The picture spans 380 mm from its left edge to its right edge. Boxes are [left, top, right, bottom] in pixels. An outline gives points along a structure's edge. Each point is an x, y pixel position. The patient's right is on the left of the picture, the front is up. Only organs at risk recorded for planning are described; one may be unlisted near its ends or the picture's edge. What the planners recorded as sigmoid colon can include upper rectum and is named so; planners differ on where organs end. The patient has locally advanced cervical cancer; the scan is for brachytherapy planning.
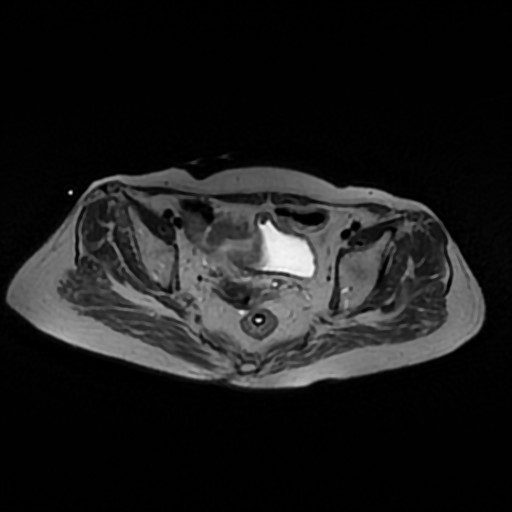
Brachytherapy planning MRI of the pelvis, axial T2 slice.
Level: about 2 cm cranial to the center of the femoral heads. Organs at risk on this slice: the bladder and the rectum. The bladder measures 6.5 x 5.0 cm (width x depth). The rectum measures 2.7 x 2.2 cm (width x depth).
Positions:
- Bladder: box [228, 211, 315, 277]
- Rectum: box [240, 309, 276, 338]